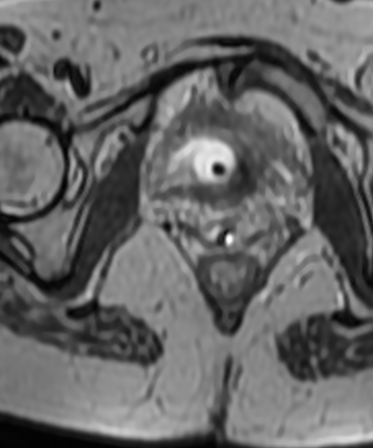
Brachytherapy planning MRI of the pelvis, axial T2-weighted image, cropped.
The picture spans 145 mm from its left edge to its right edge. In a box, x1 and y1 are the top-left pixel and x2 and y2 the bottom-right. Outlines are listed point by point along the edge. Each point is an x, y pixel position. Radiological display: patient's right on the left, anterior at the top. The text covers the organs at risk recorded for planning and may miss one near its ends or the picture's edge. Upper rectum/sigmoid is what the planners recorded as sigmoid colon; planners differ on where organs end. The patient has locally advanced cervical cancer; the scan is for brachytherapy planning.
The bladder measures 5.8 x 3.8 cm (width x depth). A gap of 22 mm separates the bladder from the rectum on this image.
Structures:
- Bladder: box x1=148 y1=103 x2=295 y2=201
- Rectum: box x1=202 y1=257 x2=258 y2=297